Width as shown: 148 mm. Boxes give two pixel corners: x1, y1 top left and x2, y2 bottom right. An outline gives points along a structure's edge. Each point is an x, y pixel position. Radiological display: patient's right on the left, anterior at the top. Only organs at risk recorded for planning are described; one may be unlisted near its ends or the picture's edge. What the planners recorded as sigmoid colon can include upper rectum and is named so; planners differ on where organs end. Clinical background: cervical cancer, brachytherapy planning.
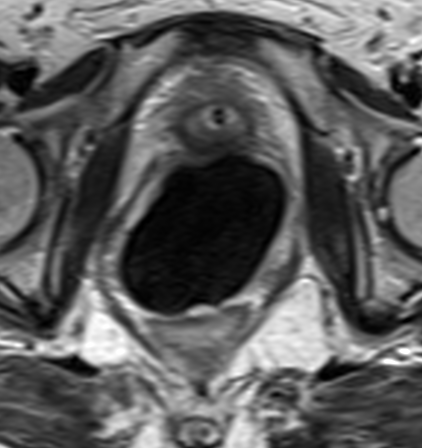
MRI of the female pelvis, axial T2 slice.
Organs at risk on this slice: the rectum. The rectum measures 35 x 16 mm (width x depth).
Positions:
- Rectum: outline 227,309 245,312 248,318 245,327 204,354 174,351 160,342 151,330 154,321 160,318 165,318 174,324 177,321 198,321